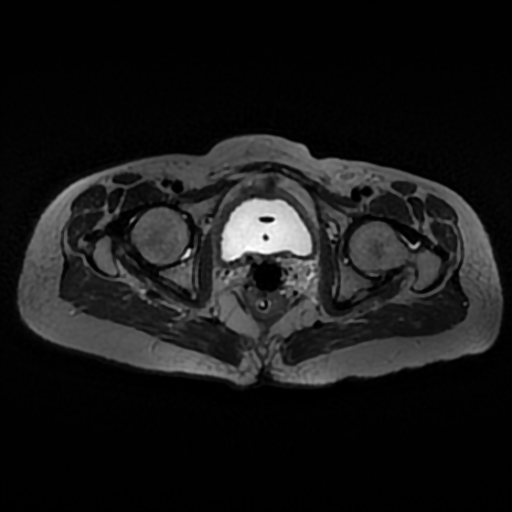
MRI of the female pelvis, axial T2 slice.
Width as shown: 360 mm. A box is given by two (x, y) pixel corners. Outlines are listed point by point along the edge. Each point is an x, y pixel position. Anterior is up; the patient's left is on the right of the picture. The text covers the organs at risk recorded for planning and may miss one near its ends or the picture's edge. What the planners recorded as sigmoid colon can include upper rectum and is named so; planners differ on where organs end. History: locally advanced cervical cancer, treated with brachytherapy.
The slice passes about 0.5 cm caudal to the center of the femoral heads. The bladder is 7.0 x 6.5 cm in width and depth on this image. The rectum is 2.9 x 2.3 cm in width and depth here. A gap of 18 mm separates the bladder from the rectum on this image.
Bladder: box (216, 177)-(315, 268).
Rectum: box (245, 287)-(285, 319).
Right femoral head: box (131, 207)-(187, 264).